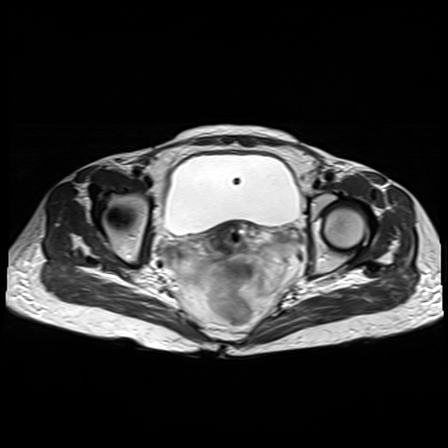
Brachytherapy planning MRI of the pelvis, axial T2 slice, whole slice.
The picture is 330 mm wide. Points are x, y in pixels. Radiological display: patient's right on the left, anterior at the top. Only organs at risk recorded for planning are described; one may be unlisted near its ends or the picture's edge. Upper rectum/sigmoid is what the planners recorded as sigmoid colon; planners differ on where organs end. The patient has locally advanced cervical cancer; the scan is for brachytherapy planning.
This image is taken about 1.5 cm above the center of the femoral heads. The upper rectum/sigmoid colon lies across the midline. The upper rectum/sigmoid colon comes within 7 mm of the bladder.
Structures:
- Bladder: (206, 188)
- Upper rectum/sigmoid colon: (224, 284)
- Right femoral head: (123, 219)
- Left femoral head: (343, 227)